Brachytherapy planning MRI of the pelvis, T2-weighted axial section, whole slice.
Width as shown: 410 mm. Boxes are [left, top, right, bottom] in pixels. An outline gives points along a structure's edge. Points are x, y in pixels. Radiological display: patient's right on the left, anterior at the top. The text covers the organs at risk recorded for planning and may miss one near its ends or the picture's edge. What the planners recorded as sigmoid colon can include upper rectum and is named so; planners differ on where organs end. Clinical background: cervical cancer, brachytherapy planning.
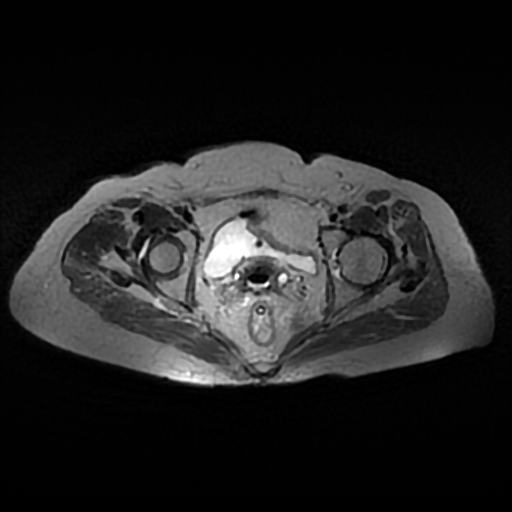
This image is taken about 1 cm above the center of the femoral heads. This slice includes the bladder, the rectum and both femoral heads. The bladder is 9.3 x 5.8 cm in width and depth on this image. The rectum measures 2.1 x 3.6 cm (width x depth).
The bladder lies at outline 253,209 262,212 265,217 263,227 280,244 316,253 317,271 308,273 276,259 256,257 242,260 221,280 208,279 203,273 203,262 214,231 224,221.
Rectum: box [249, 300, 274, 344].
Right femoral head: box [149, 242, 180, 273].
Left femoral head: box [340, 236, 384, 283].